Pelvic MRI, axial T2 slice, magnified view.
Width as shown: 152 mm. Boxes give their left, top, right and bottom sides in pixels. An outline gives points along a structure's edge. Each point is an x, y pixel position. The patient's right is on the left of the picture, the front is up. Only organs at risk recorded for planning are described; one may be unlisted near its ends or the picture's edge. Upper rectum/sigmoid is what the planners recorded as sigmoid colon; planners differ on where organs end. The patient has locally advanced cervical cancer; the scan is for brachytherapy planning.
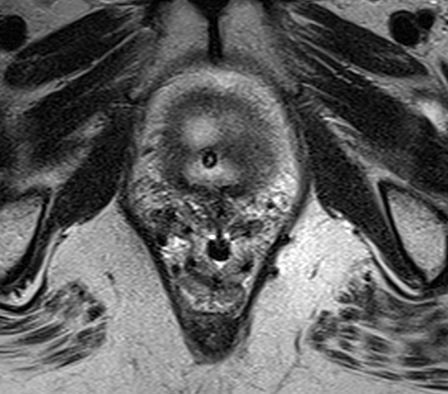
The rectum is 2.2 x 1.7 cm in width and depth here.
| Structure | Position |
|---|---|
| urinary bladder | outline (190, 92) (230, 94) (245, 102) (263, 124) (262, 153) (199, 148) (181, 159) (162, 157) (155, 148) (157, 129) (175, 102) |
| rectum | outline (181, 269) (208, 282) (236, 286) (240, 291) (240, 298) (236, 306) (223, 317) (203, 317) (195, 313) (179, 293) (179, 282) (175, 275) |